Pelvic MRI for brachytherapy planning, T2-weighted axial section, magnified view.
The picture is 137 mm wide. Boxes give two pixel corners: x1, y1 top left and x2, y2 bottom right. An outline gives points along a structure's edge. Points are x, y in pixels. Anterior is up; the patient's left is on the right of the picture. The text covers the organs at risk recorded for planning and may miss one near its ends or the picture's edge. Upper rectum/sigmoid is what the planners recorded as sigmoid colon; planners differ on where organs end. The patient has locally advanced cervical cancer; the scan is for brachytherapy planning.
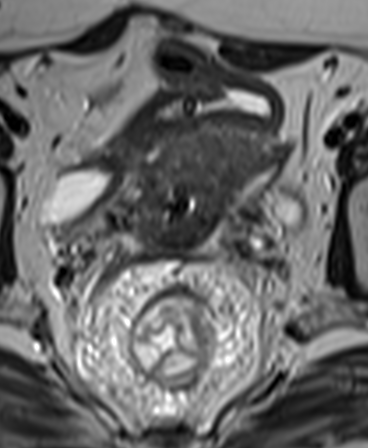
Organs at risk on this image: the urinary bladder and the rectum. The urinary bladder measures 91 x 74 mm (width x depth).
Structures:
- Urinary bladder: outline 160,40 174,40 223,68 255,75 283,100 280,125 269,132 241,114 181,118 153,132 68,230 51,234 44,227 44,202 54,181 68,167 96,156 149,100 156,86 149,58
- Rectum: box x1=130 y1=282 x2=217 y2=390